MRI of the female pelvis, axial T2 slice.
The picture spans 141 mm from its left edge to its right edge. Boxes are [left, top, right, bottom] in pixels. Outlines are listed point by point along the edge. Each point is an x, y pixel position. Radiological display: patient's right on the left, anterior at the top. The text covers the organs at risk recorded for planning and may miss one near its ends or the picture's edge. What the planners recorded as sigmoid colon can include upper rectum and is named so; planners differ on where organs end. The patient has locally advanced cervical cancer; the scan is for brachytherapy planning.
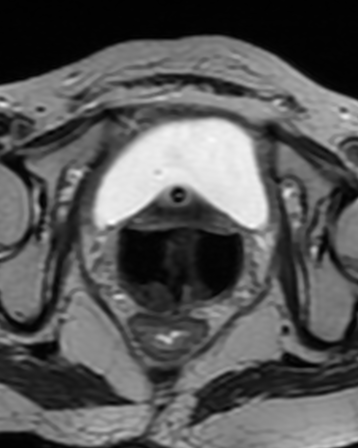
Organs at risk on this image: the bladder and the rectum.
[{"name": "bladder", "at": "box [89, 113, 270, 233]"}, {"name": "rectum", "at": "box [131, 312, 208, 359]"}]